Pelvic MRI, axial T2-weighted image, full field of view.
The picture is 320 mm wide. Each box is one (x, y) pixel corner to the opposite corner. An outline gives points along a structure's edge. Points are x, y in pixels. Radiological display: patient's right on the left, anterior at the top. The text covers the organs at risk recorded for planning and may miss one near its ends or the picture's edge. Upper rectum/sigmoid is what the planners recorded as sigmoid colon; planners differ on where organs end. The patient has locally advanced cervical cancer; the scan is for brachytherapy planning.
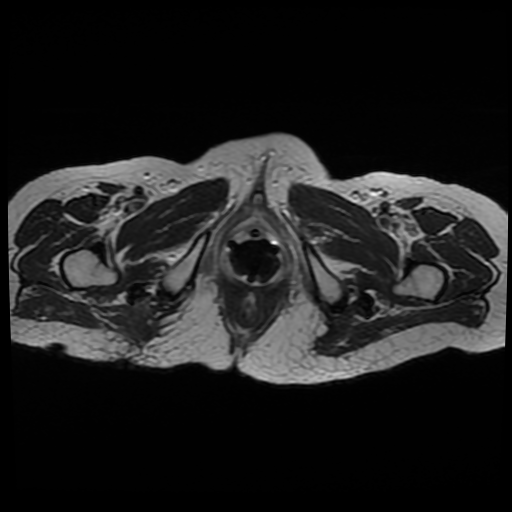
Level: about 5 cm caudal to the center of the femoral heads. The rectum measures 38 x 28 mm (width x depth).
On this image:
- Rectum: box (226, 283) to (285, 327)